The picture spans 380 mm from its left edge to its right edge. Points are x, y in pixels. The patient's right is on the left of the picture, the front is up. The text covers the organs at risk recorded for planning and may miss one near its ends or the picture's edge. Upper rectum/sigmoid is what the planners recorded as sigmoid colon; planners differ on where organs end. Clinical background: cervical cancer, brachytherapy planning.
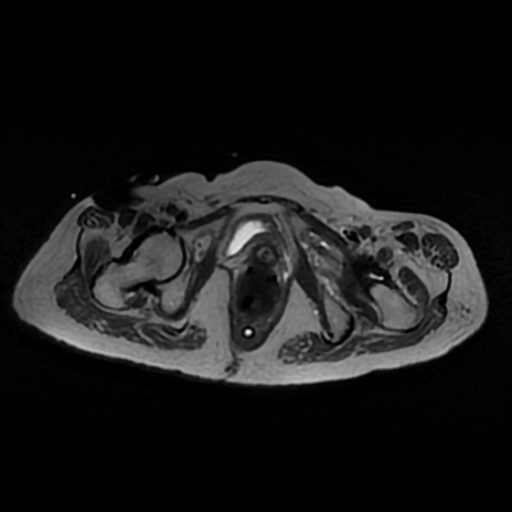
MRI of the female pelvis, axial T2 slice, whole slice.
The slice passes about 2 cm caudal to the center of the femoral heads. Organs at risk on this slice: the urinary bladder. The urinary bladder measures 40 x 32 mm (width x depth).
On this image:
- Urinary bladder: (245, 228)